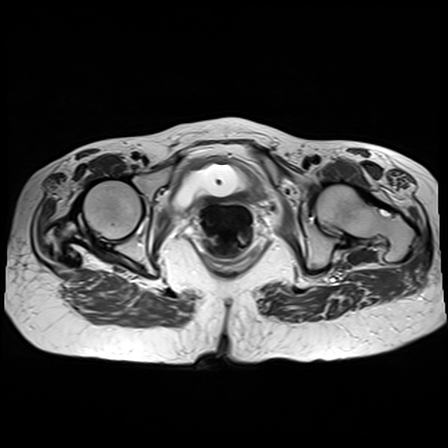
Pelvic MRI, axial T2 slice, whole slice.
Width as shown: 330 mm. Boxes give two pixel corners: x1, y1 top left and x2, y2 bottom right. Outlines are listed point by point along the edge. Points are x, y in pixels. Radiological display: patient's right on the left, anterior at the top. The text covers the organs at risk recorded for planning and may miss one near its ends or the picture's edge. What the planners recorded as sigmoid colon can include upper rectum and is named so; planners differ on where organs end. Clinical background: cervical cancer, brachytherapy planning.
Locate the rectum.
Outline 256,245 261,248 261,251 254,262 233,275 219,275 203,261 203,258 207,255 217,263 235,263 248,255.
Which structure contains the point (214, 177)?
Urinary bladder.
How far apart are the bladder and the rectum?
The urinary bladder and the rectum lie 32 mm apart at their closest.
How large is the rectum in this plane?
The rectum is 43 x 23 mm in width and depth here.
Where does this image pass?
The slice passes about 1 cm below the center of the femoral heads.